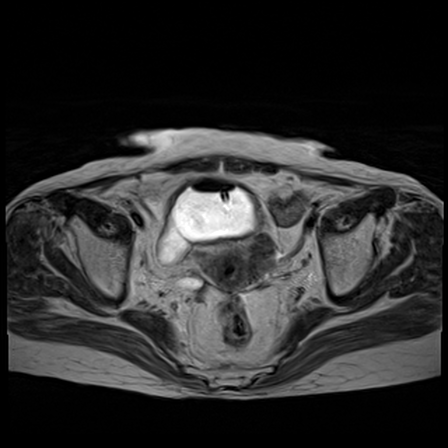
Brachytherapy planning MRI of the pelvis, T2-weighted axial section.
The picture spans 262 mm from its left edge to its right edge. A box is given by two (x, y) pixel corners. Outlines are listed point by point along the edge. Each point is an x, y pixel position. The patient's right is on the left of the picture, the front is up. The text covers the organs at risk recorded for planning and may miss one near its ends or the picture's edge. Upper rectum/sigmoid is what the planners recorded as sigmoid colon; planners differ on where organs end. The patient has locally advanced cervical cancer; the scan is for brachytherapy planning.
Level: about 2.5 cm above the center of the femoral heads. Organs at risk on this image: the urinary bladder and the rectum. The rectum is 20 x 29 mm in width and depth here.
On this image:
- Urinary bladder: box (169, 178)-(264, 240)
- Rectum: box (218, 295)-(251, 343)